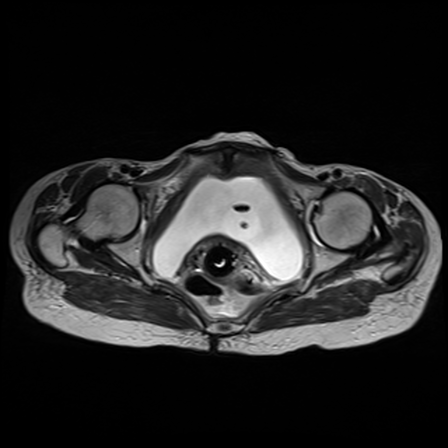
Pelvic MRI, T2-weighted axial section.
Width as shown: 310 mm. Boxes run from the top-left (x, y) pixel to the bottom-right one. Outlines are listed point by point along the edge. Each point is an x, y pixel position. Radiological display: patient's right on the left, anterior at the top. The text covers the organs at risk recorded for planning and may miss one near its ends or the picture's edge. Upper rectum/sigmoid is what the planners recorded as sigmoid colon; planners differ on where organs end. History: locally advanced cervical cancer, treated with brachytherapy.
The slice passes about 0.5 cm caudal to the center of the femoral heads. This slice includes the bladder, the rectum and the left femoral head. The rectum measures 60 x 32 mm (width x depth).
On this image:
- Bladder: outline 207,171 224,179 258,177 270,185 303,238 304,261 294,277 289,280 272,277 241,244 221,234 200,238 177,273 164,276 153,269 151,248 156,240 192,182
- Rectum: outline 241,273 256,276 272,287 269,297 241,315 230,318 209,315 186,293 186,280 191,276 227,282
- Left femoral head: outline 335,191 346,191 363,198 371,212 367,234 345,248 326,245 314,230 314,216 322,199